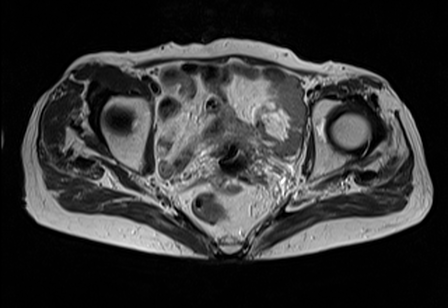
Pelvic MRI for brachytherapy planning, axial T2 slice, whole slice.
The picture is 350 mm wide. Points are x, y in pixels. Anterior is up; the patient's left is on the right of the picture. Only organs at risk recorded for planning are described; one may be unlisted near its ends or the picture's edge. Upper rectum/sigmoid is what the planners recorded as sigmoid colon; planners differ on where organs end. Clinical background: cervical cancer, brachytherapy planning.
Level: about 1.5 cm cranial to the center of the femoral heads. Organs at risk on this slice: the bladder, the rectum and the left femoral head. The rectum measures 31 x 26 mm (width x depth). A gap of 61 mm separates the bladder from the rectum on this image.
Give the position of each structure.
The bladder is seen at (210, 105).
Rectum: (203, 205).
The left femoral head is seen at (350, 130).